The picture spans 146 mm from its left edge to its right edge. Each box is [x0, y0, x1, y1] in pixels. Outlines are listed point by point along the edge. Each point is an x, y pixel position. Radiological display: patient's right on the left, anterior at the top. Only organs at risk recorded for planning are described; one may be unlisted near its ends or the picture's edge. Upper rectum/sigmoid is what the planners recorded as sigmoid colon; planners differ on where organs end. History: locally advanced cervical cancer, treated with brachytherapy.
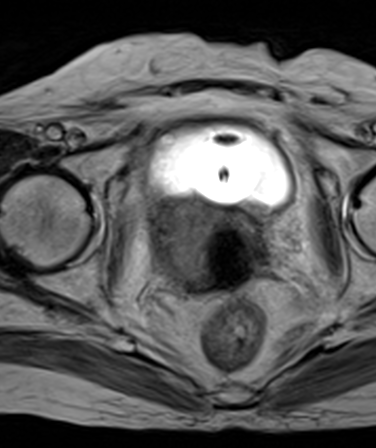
Pelvic MRI, axial T2-weighted image, magnified view.
Organs at risk on this image: the urinary bladder and the rectum. The urinary bladder measures 5.6 x 3.8 cm (width x depth). The rectum is 2.6 x 2.9 cm in width and depth here. The urinary bladder and the rectum lie 33 mm apart at their closest.
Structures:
- Urinary bladder: box [146, 118, 288, 217]
- Rectum: box [199, 300, 265, 375]